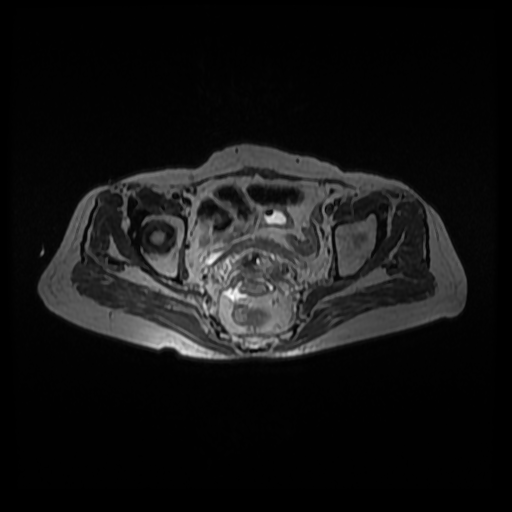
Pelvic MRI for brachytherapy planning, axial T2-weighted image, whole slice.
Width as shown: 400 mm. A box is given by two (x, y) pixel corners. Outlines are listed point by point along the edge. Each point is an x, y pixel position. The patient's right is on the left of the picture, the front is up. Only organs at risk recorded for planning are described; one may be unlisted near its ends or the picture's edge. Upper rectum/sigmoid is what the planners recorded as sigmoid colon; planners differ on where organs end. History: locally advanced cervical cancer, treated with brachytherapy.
This image is taken about 2 cm cranial to the center of the femoral heads. Organs at risk on this image: the bladder, the rectum and the right femoral head. This slice cuts the bladder in two places.
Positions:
- Bladder (part 1): outline (245, 237) (269, 237) (276, 239) (284, 243) (286, 246) (285, 250) (304, 261) (305, 265) (301, 268) (268, 250) (240, 251) (228, 255) (216, 264) (206, 262) (206, 257) (214, 250) (229, 242)
- Bladder (part 2): outline (267, 209) (282, 209) (286, 211) (292, 220) (291, 226) (260, 226) (259, 222) (264, 211)
- Rectum: outline (238, 303) (245, 304) (249, 310) (261, 309) (266, 311) (267, 316) (265, 320) (260, 324) (243, 324) (236, 321) (233, 316) (233, 310)
- Right femoral head: outline (155, 231) (158, 231) (162, 233) (163, 235) (163, 238) (161, 242) (159, 243) (154, 243) (150, 239) (151, 234)